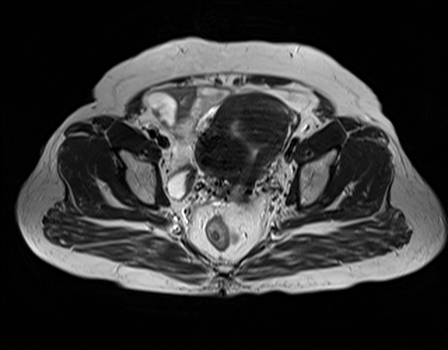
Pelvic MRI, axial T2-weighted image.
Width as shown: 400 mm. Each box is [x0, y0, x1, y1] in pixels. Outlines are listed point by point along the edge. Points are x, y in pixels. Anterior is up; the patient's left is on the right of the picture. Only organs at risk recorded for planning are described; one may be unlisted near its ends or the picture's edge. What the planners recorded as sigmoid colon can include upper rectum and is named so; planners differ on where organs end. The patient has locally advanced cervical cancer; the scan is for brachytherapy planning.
This image is taken about 2.5 cm cranial to the center of the femoral heads. The bladder measures 2.9 x 3.2 cm (width x depth). The rectum measures 2.1 x 3.2 cm (width x depth).
Bladder: outline 182,164 195,167 198,171 191,191 179,199 172,199 167,193 168,177.
Rectum: outline 217,214 223,217 228,233 228,242 223,249 217,249 206,235 206,224.